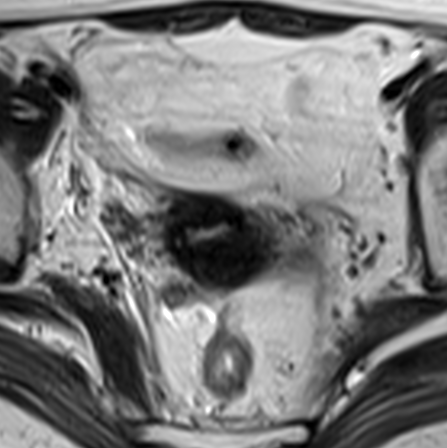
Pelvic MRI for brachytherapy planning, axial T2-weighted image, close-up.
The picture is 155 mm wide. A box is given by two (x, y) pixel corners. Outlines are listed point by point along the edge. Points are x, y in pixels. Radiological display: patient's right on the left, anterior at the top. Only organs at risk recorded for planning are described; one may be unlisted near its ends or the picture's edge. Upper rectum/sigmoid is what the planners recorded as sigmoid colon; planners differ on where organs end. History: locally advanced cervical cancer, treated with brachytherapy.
Organs at risk on this slice: the urinary bladder and the rectum.
[{"name": "urinary bladder", "at": "box (145, 126)-(256, 163)"}, {"name": "rectum", "at": "box (200, 328)-(250, 392)"}]